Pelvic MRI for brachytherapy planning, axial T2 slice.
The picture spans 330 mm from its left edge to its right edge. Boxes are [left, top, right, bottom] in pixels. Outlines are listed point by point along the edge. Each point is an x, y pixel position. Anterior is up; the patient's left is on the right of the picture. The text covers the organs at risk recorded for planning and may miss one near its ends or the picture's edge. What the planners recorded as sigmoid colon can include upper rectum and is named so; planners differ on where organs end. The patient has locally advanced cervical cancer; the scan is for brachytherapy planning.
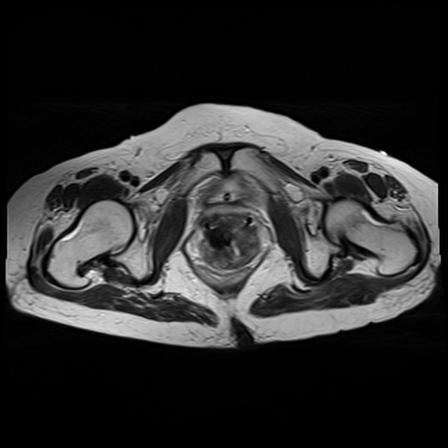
This image is taken about 2 cm below the center of the femoral heads. Organs at risk on this image: the bladder and the rectum.
The bladder is seen at outline 224,179 237,181 244,188 244,198 235,202 207,202 206,198.
The rectum is seen at outline 199,266 203,266 216,273 223,275 231,275 241,269 245,269 248,266 251,268 251,270 240,282 228,284 217,284 207,279 198,269.